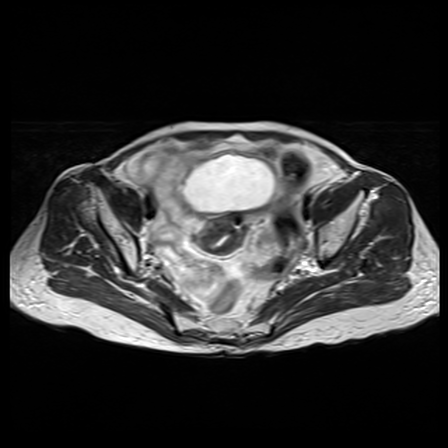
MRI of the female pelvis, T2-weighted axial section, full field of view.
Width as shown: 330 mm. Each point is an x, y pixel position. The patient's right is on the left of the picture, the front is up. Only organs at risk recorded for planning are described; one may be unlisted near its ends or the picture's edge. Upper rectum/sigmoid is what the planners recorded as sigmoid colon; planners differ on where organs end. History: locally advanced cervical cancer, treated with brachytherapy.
Level: about 4 cm above the center of the femoral heads. This slice includes the bladder and the upper rectum/sigmoid colon. The bladder is 7.3 x 4.3 cm in width and depth on this image. The upper rectum/sigmoid colon is seen across the midline. The upper rectum/sigmoid colon comes within 2 mm of the bladder.
Bladder: (221, 182).
The upper rectum/sigmoid colon is seen at (283, 238).